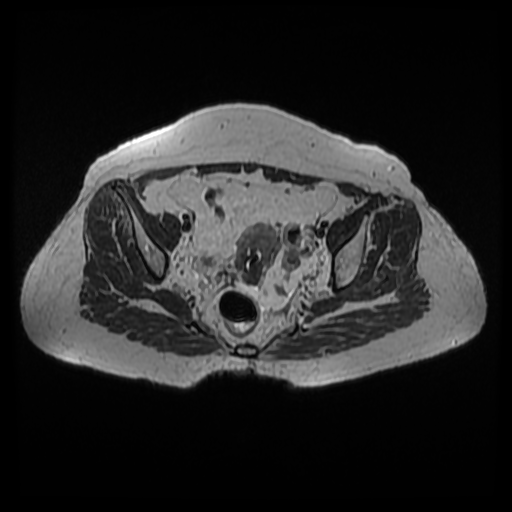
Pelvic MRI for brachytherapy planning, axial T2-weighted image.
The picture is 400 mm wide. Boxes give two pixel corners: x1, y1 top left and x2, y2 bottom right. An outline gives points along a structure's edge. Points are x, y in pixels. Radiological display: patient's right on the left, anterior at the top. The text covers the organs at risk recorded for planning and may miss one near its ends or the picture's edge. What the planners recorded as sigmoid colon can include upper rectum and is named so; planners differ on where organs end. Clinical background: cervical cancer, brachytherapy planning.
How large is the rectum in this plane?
The rectum is 38 x 38 mm in width and depth here.
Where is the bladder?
Box x1=201 y1=256 x2=213 y2=266.
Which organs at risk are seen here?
Organs at risk on this image: the bladder and the rectum.
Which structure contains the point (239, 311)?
Rectum.
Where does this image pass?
The slice passes about 3.5 cm above the center of the femoral heads.